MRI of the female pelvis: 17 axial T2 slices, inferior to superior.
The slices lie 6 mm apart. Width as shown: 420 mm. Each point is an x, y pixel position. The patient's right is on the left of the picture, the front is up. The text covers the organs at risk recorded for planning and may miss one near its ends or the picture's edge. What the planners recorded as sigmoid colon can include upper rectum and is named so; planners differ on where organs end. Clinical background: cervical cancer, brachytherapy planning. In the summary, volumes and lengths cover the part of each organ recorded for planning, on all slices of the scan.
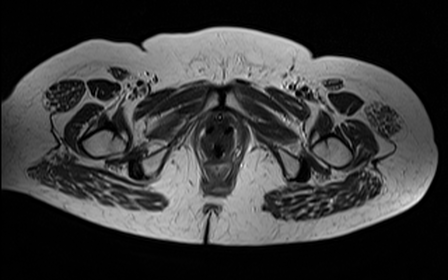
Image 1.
The slice passes about 4.5 cm below the center of the femoral heads. Points: rectum (217, 172).
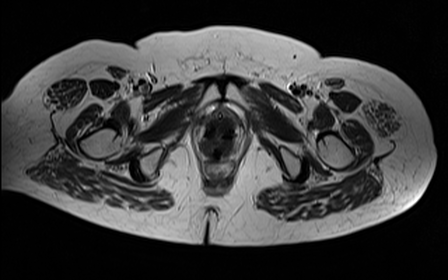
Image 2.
The slice passes about 4 cm caudal to the center of the femoral heads. Points: rectum (221, 171).
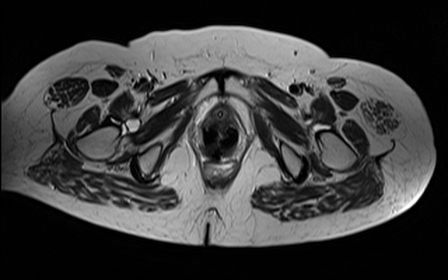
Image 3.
This image is taken about 3 cm caudal to the center of the femoral heads. Points: rectum (217, 172).
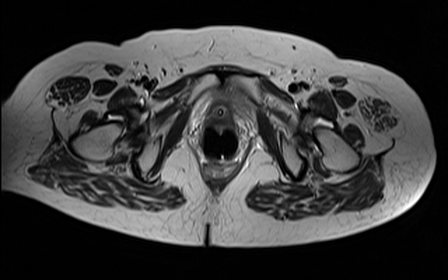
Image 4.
Level: about 2.5 cm caudal to the center of the femoral heads. Points: rectum (214, 170). The rectum measures 32 x 14 mm (width x depth).
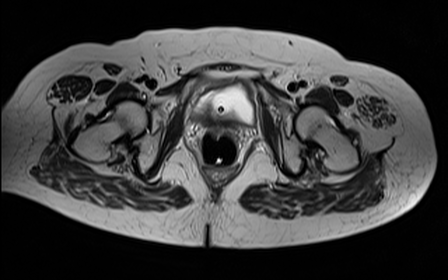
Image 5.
This image is taken about 2 cm below the center of the femoral heads. Points: bladder (234, 101), rectum (220, 174).
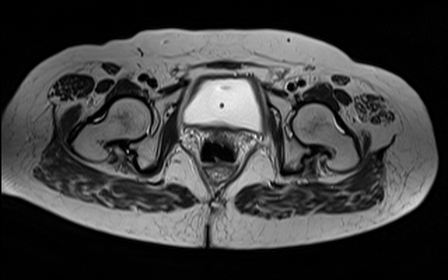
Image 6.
The slice passes about 1.5 cm below the center of the femoral heads. Points: bladder (219, 101), rectum (216, 174).
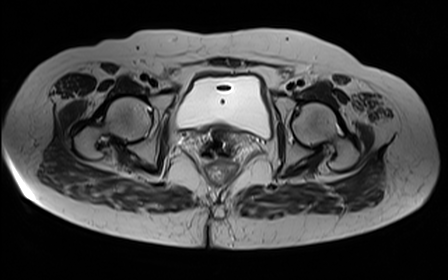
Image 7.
Level: about 1 cm below the center of the femoral heads. Points: bladder (237, 98), rectum (219, 172). The bladder and the rectum lie 30 mm apart at their closest.
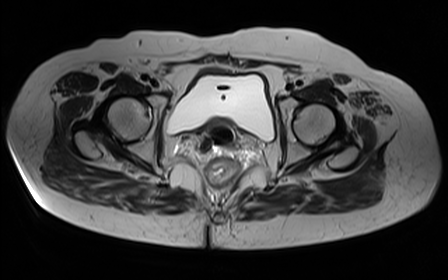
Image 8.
Level: near the widest part of the femoral heads. Points: bladder (242, 97), rectum (220, 170), right femoral head (128, 119), left femoral head (312, 125).
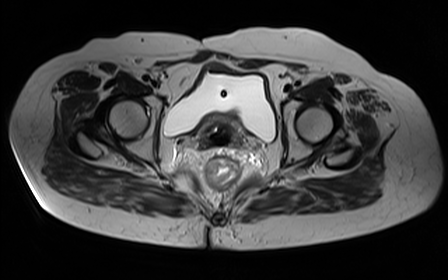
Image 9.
Level: near the center of the femoral heads. Points: bladder (219, 88), rectum (220, 172), right femoral head (128, 119), left femoral head (312, 125).
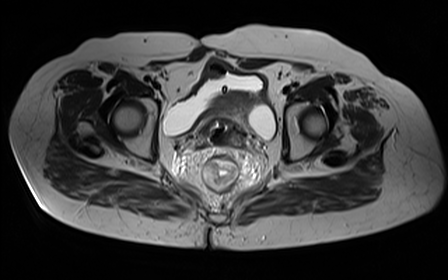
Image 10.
Level: about 1 cm cranial to the center of the femoral heads. Points: bladder (221, 88), rectum (219, 174), right femoral head (126, 118), left femoral head (314, 125). The bladder is 109 x 81 mm in width and depth on this image. A gap of 33 mm separates the bladder from the rectum on this image.
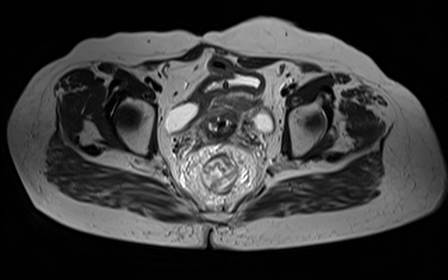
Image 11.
This image is taken about 1.5 cm cranial to the center of the femoral heads. Points: bladder (223, 77), rectum (219, 174). The bladder and the rectum lie 37 mm apart at their closest.
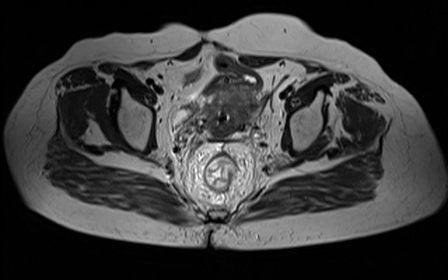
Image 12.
The slice passes about 2 cm above the center of the femoral heads. Points: bladder (228, 70), rectum (219, 171).
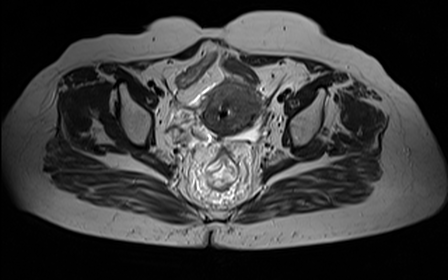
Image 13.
This image is taken about 3 cm above the center of the femoral heads. Points: bladder (228, 62), rectum (223, 171). The rectum measures 32 x 41 mm (width x depth).
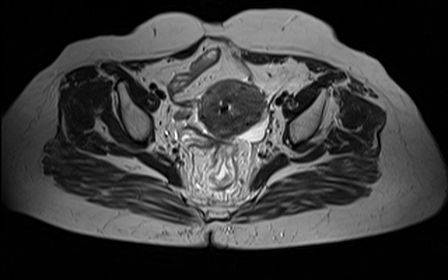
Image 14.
The slice passes about 3.5 cm above the center of the femoral heads. Points: upper rectum/sigmoid colon (223, 171). The upper rectum/sigmoid colon lies across the midline.
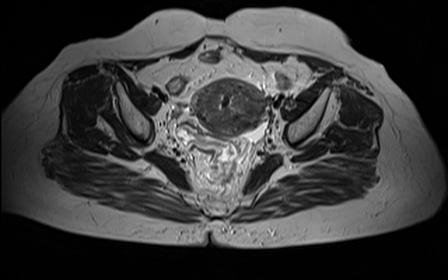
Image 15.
Level: about 4 cm cranial to the center of the femoral heads. Points: upper rectum/sigmoid colon (223, 153). The upper rectum/sigmoid colon lies across the midline.
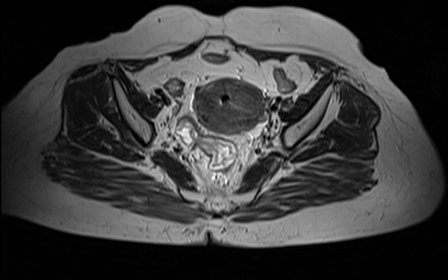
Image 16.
The slice passes about 4.5 cm above the center of the femoral heads. Points: upper rectum/sigmoid colon (221, 151). The upper rectum/sigmoid colon lies across the midline.
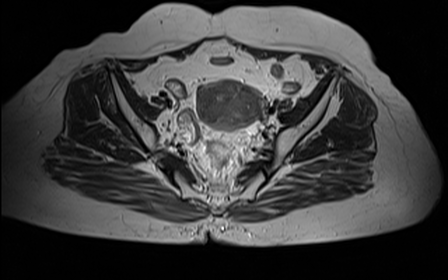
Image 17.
Level: about 5 cm above the center of the femoral heads. Points: upper rectum/sigmoid colon (part 1) (189, 133), upper rectum/sigmoid colon (part 2) (219, 153). This slice cuts the upper rectum/sigmoid colon in two places.
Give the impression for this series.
Bladder, as recorded: about 173 mL, 5.7 cm tall. The recorded part of the rectum is 7.8 cm tall, about 46 mL. The recorded part of the upper rectum/sigmoid colon is 2.4 cm tall, about 34 mL. The rectum is deepest on image 12 (41 mm front to back). The femoral heads are widest near image 8.